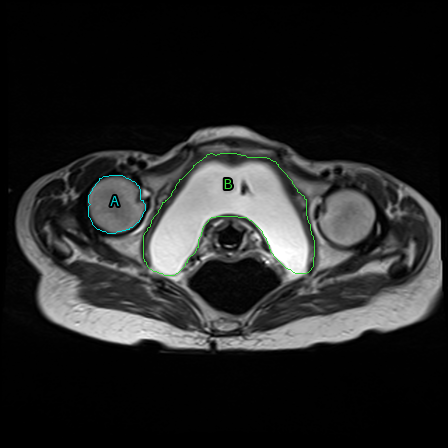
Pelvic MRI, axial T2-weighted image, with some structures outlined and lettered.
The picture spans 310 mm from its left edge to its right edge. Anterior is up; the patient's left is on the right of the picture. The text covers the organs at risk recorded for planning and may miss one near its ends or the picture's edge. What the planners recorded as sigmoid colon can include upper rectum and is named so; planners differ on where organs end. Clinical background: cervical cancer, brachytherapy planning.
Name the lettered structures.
A: right femoral head
B: urinary bladder
The slice passes near the widest part of the femoral heads. On this section the femoral heads are 4.2 cm (right) and 4.3 cm (left) across.